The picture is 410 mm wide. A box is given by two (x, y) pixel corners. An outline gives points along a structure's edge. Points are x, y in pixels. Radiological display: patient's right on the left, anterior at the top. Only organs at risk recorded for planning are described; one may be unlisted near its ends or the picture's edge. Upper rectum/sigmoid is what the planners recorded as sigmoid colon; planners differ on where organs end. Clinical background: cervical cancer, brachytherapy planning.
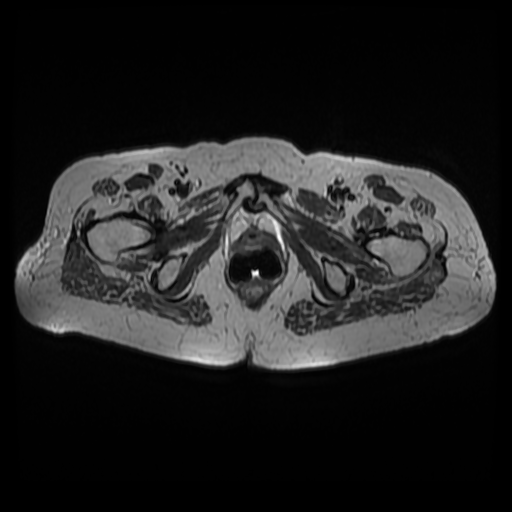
Pelvic MRI for brachytherapy planning, T2-weighted axial section.
The slice passes about 2.5 cm caudal to the center of the femoral heads. The rectum measures 1.9 x 1.5 cm (width x depth).
On this image:
- Rectum: outline (247, 283) (254, 283) (255, 284) (263, 285) (265, 286) (266, 290) (264, 294) (257, 300) (251, 301) (246, 297) (243, 292) (243, 287)